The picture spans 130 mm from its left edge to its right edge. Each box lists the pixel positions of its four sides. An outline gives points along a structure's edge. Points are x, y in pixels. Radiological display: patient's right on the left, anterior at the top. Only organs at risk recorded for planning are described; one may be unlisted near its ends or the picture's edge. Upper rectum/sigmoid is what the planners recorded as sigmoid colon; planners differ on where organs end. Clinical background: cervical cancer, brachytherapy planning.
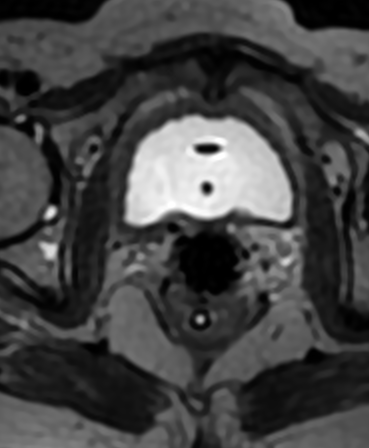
Pelvic MRI for brachytherapy planning, T2-weighted axial section, close-up.
This slice includes the urinary bladder and the rectum. The urinary bladder is 64 x 49 mm in width and depth on this image. The rectum measures 31 x 23 mm (width x depth).
[{"name": "urinary bladder", "at": "outline (188, 98) (230, 102) (266, 126) (296, 188) (292, 216) (228, 212) (170, 220) (142, 234) (118, 228) (122, 162) (132, 134) (154, 110)"}, {"name": "rectum", "at": "outline (170, 284) (176, 286) (178, 294) (194, 306) (224, 306) (242, 300) (248, 308) (240, 324) (222, 344) (214, 348) (196, 348) (182, 338) (166, 314) (162, 292)"}]